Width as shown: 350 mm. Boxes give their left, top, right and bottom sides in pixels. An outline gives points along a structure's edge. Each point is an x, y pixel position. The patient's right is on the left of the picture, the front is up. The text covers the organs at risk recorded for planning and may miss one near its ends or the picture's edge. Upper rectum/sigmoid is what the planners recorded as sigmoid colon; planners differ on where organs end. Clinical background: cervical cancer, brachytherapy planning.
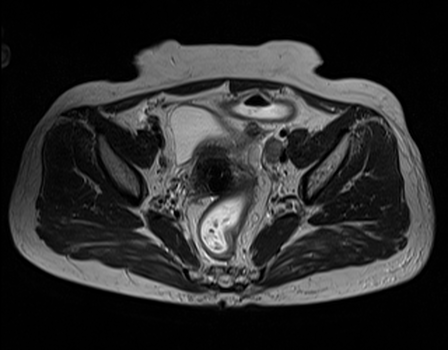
Brachytherapy planning MRI of the pelvis, axial T2 slice, full field of view.
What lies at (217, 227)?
Upper rectum/sigmoid colon.
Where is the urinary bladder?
Box left=172, top=104, right=234, bottom=164.
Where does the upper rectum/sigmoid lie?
The upper rectum/sigmoid colon lies across the midline.
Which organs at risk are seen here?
This slice includes the urinary bladder and the upper rectum/sigmoid colon.
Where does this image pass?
The slice passes about 4.5 cm cranial to the center of the femoral heads.